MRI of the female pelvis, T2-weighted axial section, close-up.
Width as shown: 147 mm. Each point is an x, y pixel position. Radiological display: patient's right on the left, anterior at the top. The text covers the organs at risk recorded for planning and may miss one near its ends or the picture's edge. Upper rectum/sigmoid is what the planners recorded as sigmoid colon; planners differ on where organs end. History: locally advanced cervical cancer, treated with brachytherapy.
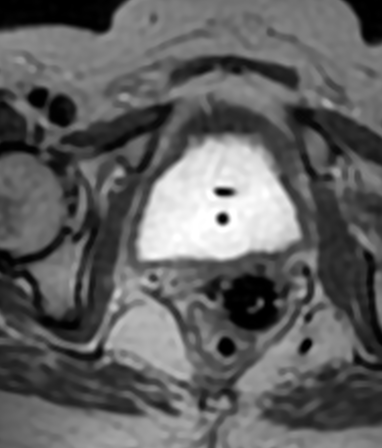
The bladder measures 70 x 64 mm (width x depth). The rectum measures 25 x 27 mm (width x depth).
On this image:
- Bladder: (229, 188)
- Rectum: (223, 343)